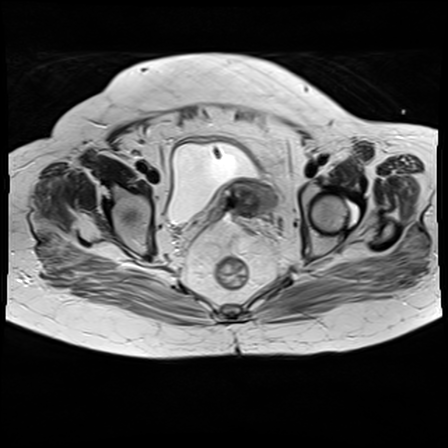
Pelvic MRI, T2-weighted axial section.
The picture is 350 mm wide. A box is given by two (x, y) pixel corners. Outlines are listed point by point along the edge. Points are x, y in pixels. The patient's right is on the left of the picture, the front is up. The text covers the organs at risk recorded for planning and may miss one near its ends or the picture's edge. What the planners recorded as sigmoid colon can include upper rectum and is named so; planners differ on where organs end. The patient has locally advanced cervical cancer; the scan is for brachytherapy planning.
This image is taken about 1 cm cranial to the center of the femoral heads. Organs at risk on this image: the urinary bladder, the rectum and the left femoral head. The urinary bladder measures 74 x 71 mm (width x depth). The rectum is 25 x 25 mm in width and depth here. The urinary bladder and the rectum lie 39 mm apart at their closest.
Urinary bladder: box (165, 136)-(259, 226).
Rectum: box (217, 256)-(248, 287).
Left femoral head: box (312, 195)-(346, 230).